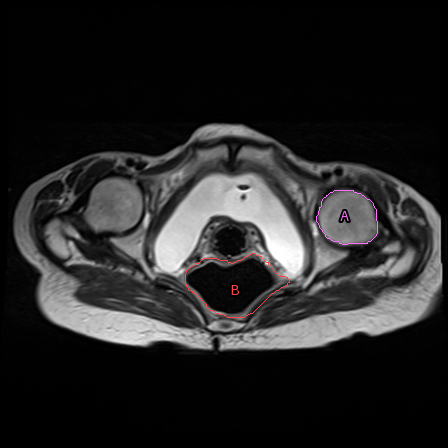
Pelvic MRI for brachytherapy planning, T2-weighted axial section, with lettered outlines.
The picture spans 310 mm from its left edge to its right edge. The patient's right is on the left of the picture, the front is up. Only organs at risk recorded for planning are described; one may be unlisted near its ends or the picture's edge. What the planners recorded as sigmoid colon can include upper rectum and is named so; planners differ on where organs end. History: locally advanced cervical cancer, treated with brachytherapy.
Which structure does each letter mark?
A: left femoral head
B: rectum
The slice passes near the center of the femoral heads. The bladder and the rectum lie 1 mm apart at their closest.